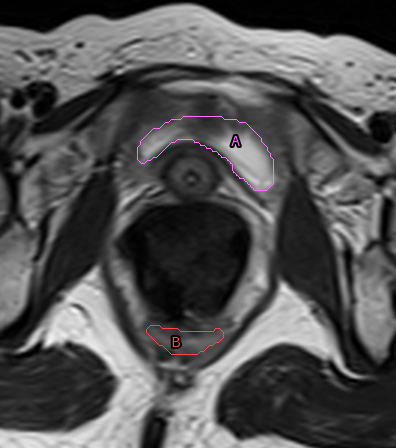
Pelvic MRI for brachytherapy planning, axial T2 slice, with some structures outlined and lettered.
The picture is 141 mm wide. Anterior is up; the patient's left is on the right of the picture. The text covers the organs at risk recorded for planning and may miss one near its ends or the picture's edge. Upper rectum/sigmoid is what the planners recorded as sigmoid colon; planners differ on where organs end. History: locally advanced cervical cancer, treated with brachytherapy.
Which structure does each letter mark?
A: urinary bladder
B: rectum
The rectum measures 28 x 11 mm (width x depth).